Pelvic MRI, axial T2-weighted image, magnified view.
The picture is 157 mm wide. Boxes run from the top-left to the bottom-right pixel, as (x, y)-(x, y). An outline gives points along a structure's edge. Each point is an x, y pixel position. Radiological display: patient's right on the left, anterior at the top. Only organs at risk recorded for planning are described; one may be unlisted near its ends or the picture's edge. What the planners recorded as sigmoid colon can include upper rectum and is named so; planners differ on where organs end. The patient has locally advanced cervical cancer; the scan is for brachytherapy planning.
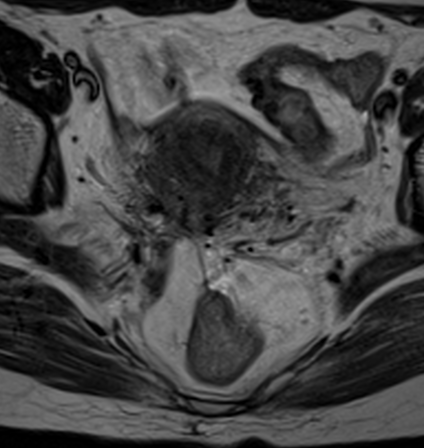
This slice includes the rectum. The rectum measures 27 x 38 mm (width x depth).
The rectum is seen at outline (210, 288) (222, 290) (239, 308) (244, 323) (261, 339) (241, 378) (228, 387) (210, 387) (197, 381) (191, 367) (193, 310).